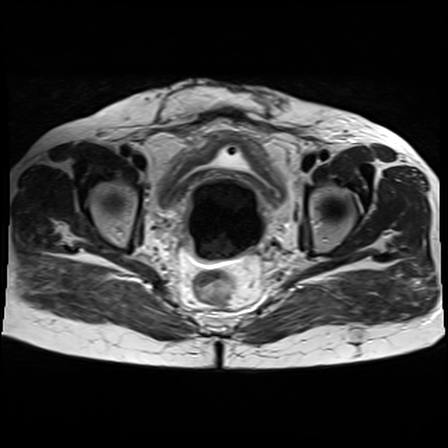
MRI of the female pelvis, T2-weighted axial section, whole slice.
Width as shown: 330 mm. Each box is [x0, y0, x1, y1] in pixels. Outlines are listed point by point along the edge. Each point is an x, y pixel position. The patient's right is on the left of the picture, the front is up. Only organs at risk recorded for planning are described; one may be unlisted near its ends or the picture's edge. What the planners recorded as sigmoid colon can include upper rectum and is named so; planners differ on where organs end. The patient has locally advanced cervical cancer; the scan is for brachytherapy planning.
This image is taken about 2 cm cranial to the center of the femoral heads. This slice includes the urinary bladder and the rectum. The urinary bladder measures 9.4 x 5.6 cm (width x depth). The rectum measures 3.1 x 2.8 cm (width x depth).
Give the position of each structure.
The urinary bladder is seen at outline 219,132 240,133 254,140 263,149 275,178 283,191 282,198 270,198 263,188 247,172 231,168 214,168 196,174 179,191 171,203 165,206 160,205 157,200 157,185 177,156 191,149 203,147 209,139.
The rectum is seen at box [193, 269, 234, 306].